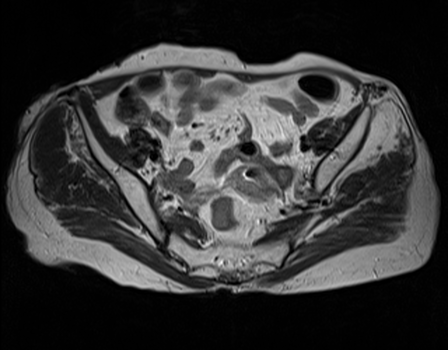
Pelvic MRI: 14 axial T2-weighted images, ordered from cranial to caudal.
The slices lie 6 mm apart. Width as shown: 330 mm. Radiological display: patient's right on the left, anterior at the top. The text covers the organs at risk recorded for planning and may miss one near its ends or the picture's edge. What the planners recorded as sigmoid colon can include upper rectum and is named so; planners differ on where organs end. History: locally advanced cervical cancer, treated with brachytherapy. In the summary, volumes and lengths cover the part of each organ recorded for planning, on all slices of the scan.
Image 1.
Level: about 5.5 cm cranial to the center of the femoral heads. Organs at risk on this slice: the upper rectum/sigmoid. The upper rectum/sigmoid is seen to the patient's right of the midline.
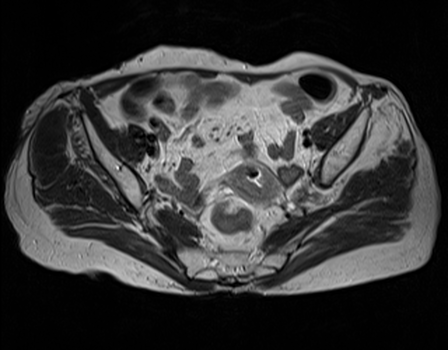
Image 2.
The slice passes about 5 cm cranial to the center of the femoral heads. This slice includes the upper rectum/sigmoid. The upper rectum/sigmoid is seen across the midline.
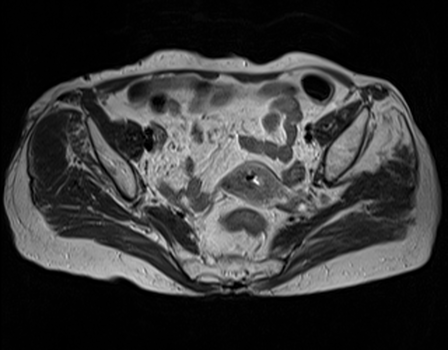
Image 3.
The slice passes about 4.5 cm above the center of the femoral heads. Organs at risk on this image: the upper rectum/sigmoid.
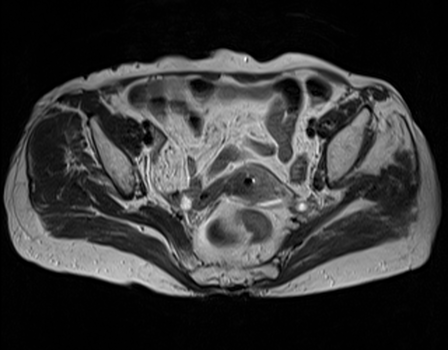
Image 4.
The slice passes about 4 cm cranial to the center of the femoral heads. Organs at risk on this slice: the rectum.
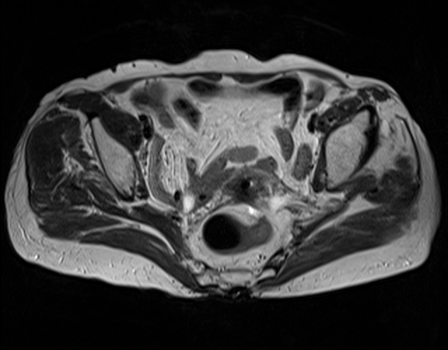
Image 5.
Level: about 3 cm cranial to the center of the femoral heads. Organs at risk on this slice: the rectum.
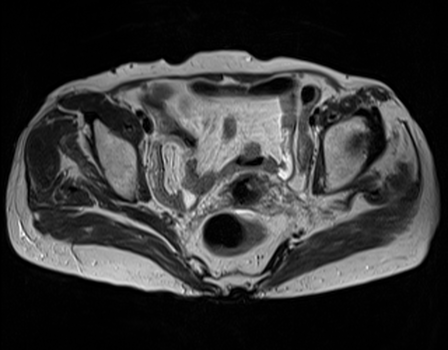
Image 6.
This image is taken about 2.5 cm cranial to the center of the femoral heads. Organs at risk on this image: the bladder and the rectum.
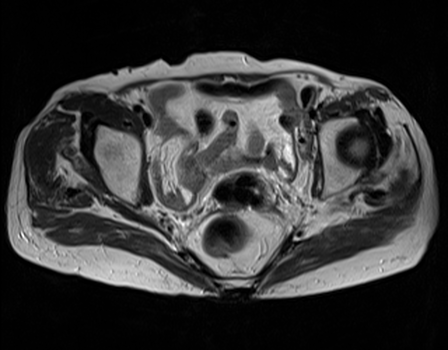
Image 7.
The slice passes about 2 cm above the center of the femoral heads. Organs at risk on this image: the bladder, the rectum and the left femoral head.
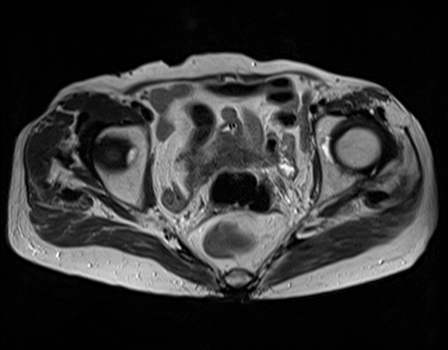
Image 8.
The slice passes about 1.5 cm cranial to the center of the femoral heads. Organs at risk on this image: the bladder, the rectum and the left femoral head.
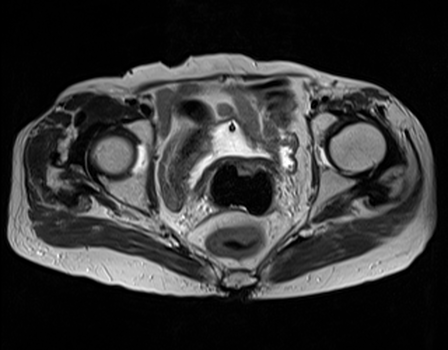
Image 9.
Level: about 1 cm above the center of the femoral heads. This slice includes the bladder, the rectum and both femoral heads. The bladder measures 69 x 54 mm (width x depth).
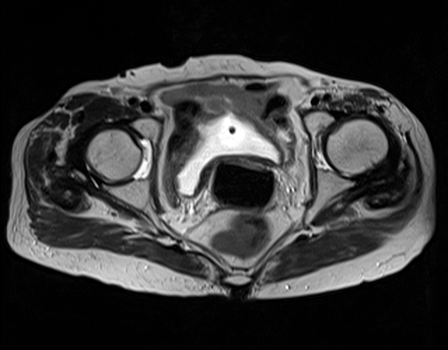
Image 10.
Level: near the center of the femoral heads. This slice includes the bladder, the rectum and both femoral heads. On this section the femoral heads are 41 mm (right) and 45 mm (left) across.
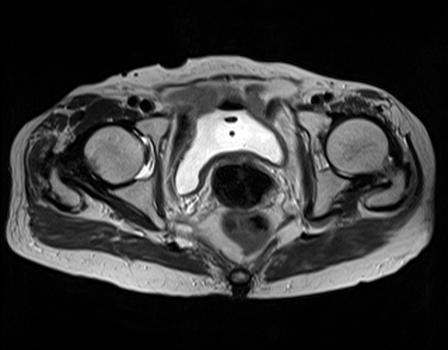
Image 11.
The slice passes near the center of the femoral heads. Organs at risk on this image: the bladder and the rectum. The bladder is 86 x 73 mm in width and depth on this image.
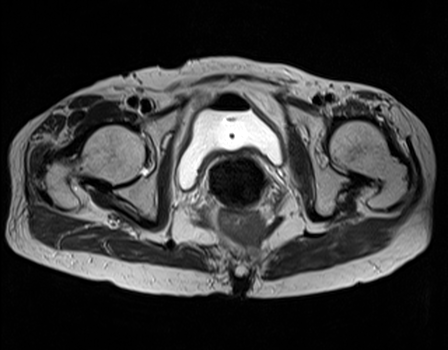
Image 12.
Level: about 1 cm caudal to the center of the femoral heads. Organs at risk on this image: the bladder and the rectum. The bladder measures 80 x 73 mm (width x depth).
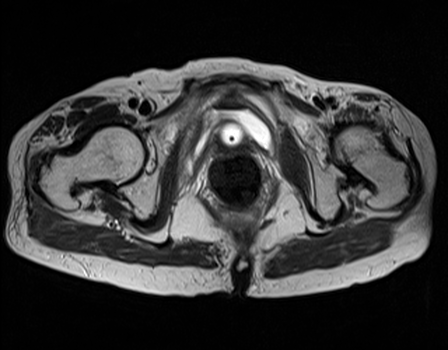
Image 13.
This image is taken about 1.5 cm below the center of the femoral heads. This slice includes the bladder and the rectum. The bladder is 66 x 61 mm in width and depth on this image.
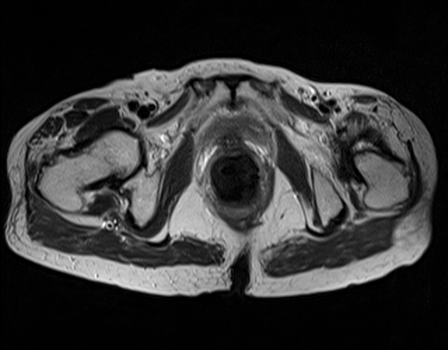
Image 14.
Level: about 2 cm caudal to the center of the femoral heads. Organs at risk on this slice: the rectum.
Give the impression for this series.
- Bladder, as recorded: about 71 mL, 5.1 cm tall.
- The recorded part of the rectum is 6.6 cm tall, about 59 mL.
- The recorded part of the upper rectum/sigmoid is 1.8 cm tall, about 10 mL.
- The rectum is deepest on image 5 (41 mm front to back).
- The femoral heads are widest near image 10.